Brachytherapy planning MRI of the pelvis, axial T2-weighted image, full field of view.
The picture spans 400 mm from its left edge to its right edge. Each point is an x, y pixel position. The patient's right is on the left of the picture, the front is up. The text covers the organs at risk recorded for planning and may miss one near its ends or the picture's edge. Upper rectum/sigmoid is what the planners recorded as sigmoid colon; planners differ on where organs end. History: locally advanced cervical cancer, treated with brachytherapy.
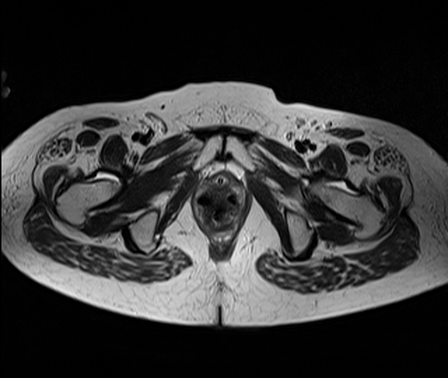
Level: about 2 cm caudal to the center of the femoral heads. Organs at risk on this slice: the rectum. The rectum is 24 x 21 mm in width and depth here.
On this image:
- Rectum: (221, 237)